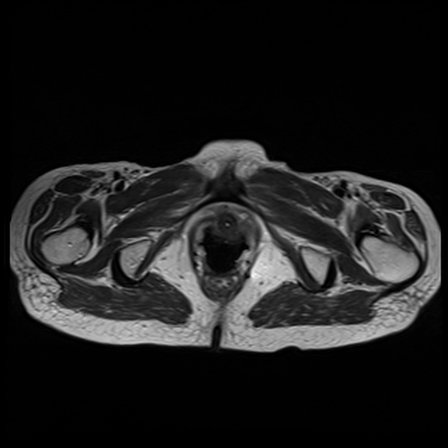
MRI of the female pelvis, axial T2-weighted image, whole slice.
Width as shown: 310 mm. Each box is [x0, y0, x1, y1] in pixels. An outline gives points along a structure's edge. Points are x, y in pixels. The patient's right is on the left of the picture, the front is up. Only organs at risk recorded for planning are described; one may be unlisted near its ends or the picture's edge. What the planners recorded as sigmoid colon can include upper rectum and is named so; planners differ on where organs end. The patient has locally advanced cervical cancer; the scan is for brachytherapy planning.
This image is taken about 3.5 cm caudal to the center of the femoral heads. Organs at risk on this slice: the rectum. The rectum is 26 x 18 mm in width and depth here.
[{"name": "rectum", "at": "outline 207,273 212,275 213,277 214,276 235,276 238,277 240,284 233,296 227,298 224,297 216,298 210,296 203,286 203,277"}]